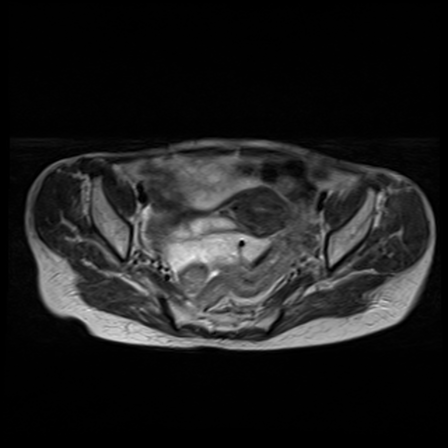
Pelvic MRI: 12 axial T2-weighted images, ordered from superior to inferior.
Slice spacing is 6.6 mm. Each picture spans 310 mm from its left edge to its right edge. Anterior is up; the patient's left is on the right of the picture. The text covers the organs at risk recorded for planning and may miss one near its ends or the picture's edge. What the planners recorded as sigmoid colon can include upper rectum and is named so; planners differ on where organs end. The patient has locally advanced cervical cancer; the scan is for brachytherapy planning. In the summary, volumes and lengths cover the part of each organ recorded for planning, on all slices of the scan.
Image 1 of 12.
This image is taken about 4.5 cm cranial to the center of the femoral heads. This slice includes the upper rectum/sigmoid colon. The upper rectum/sigmoid colon is seen across the midline.
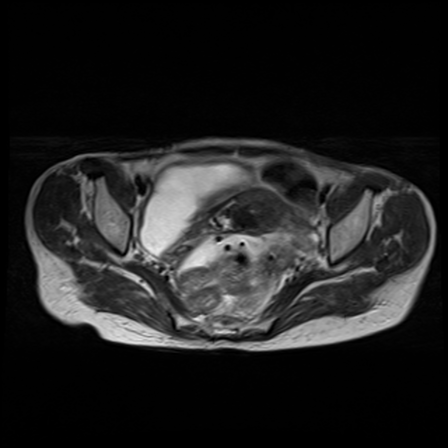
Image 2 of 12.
This image is taken about 4 cm cranial to the center of the femoral heads. This slice includes the urinary bladder and the upper rectum/sigmoid colon. The upper rectum/sigmoid colon lies across the midline.
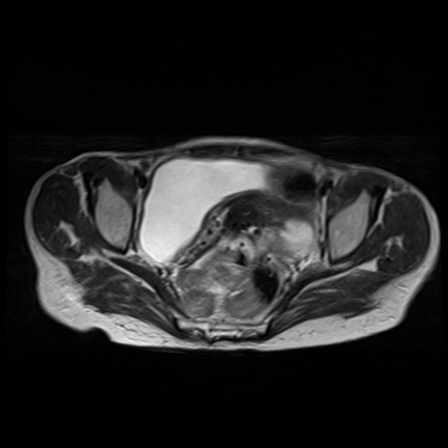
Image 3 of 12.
This image is taken about 3 cm cranial to the center of the femoral heads. Organs at risk on this slice: the urinary bladder and the rectum. This slice cuts the urinary bladder in two places.
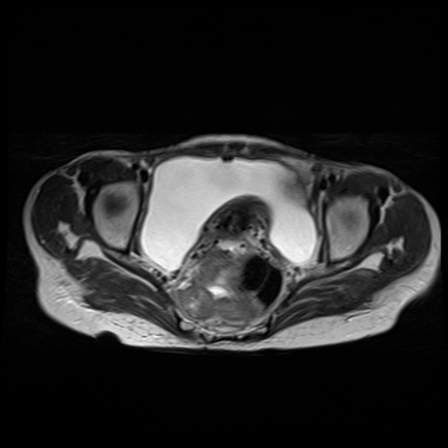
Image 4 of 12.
This image is taken about 2.5 cm cranial to the center of the femoral heads. This slice includes the urinary bladder and the rectum. The urinary bladder is 124 x 81 mm in width and depth on this image.
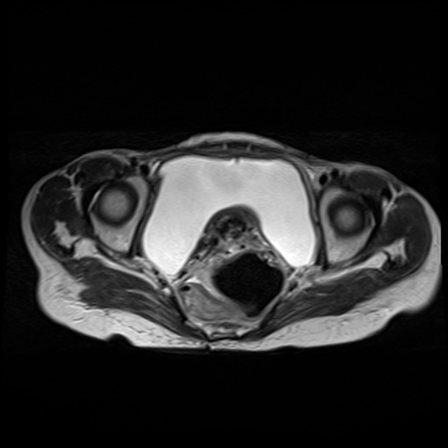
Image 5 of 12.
This image is taken about 2 cm above the center of the femoral heads. Organs at risk on this image: the urinary bladder, the rectum and both femoral heads.
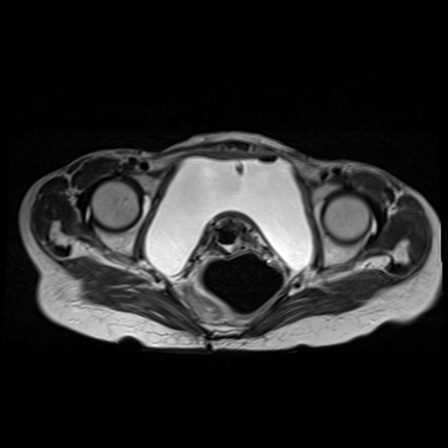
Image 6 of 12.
The slice passes about 1 cm above the center of the femoral heads. Organs at risk on this image: the urinary bladder, the rectum and both femoral heads.
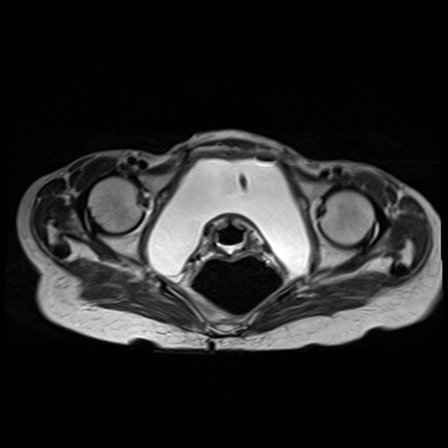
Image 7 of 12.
Level: near the center of the femoral heads. Organs at risk on this slice: the urinary bladder, the rectum and both femoral heads. The urinary bladder measures 118 x 86 mm (width x depth).
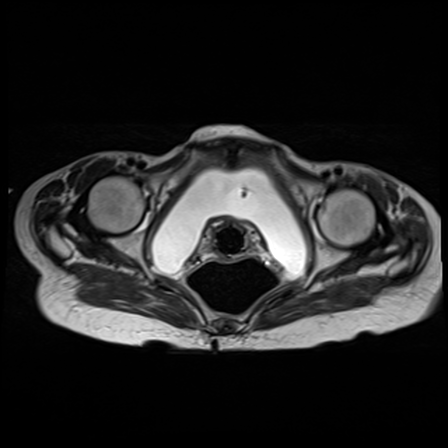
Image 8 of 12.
This image is taken near the center of the femoral heads. Organs at risk on this slice: the urinary bladder, the rectum and both femoral heads. A gap of 5 mm separates the urinary bladder from the rectum on this image.
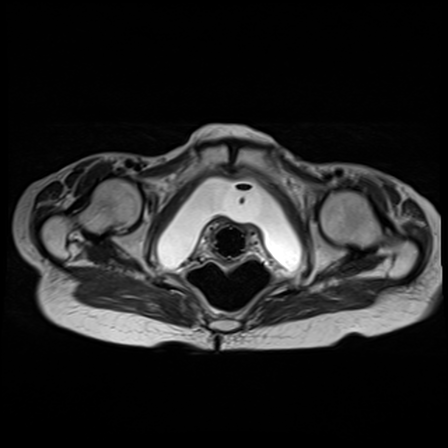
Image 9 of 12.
The slice passes about 1 cm caudal to the center of the femoral heads. This slice includes the urinary bladder and the rectum. The urinary bladder is 115 x 78 mm in width and depth on this image.
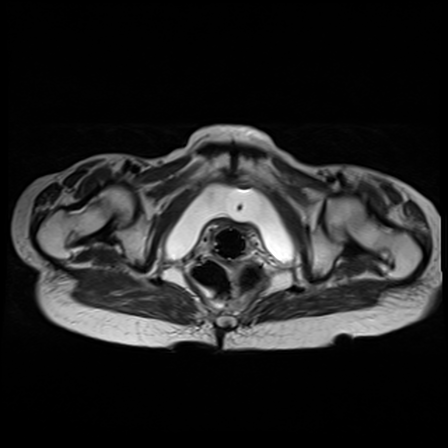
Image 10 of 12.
The slice passes about 1.5 cm caudal to the center of the femoral heads. Organs at risk on this image: the urinary bladder and the rectum. The rectum is 58 x 42 mm in width and depth here.
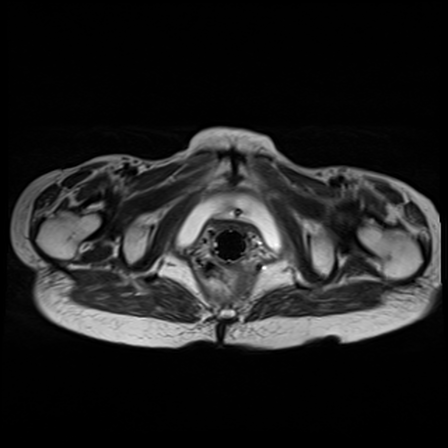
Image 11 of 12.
Level: about 2 cm below the center of the femoral heads. Organs at risk on this image: the urinary bladder and the rectum.
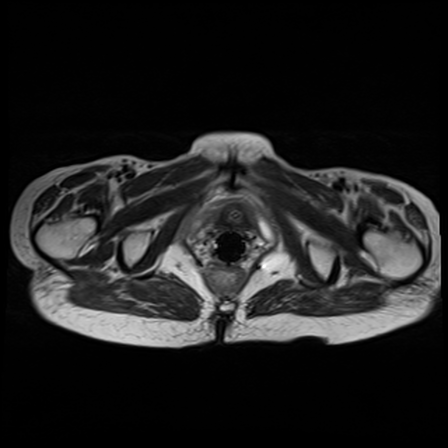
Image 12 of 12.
Level: about 3 cm below the center of the femoral heads. This slice includes the urinary bladder.
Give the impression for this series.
Urinary bladder, as recorded: about 334 mL, 7.3 cm tall. The recorded part of the rectum is 5.9 cm tall, about 127 mL. The recorded part of the upper rectum/sigmoid colon is 1.3 cm tall, about 28 mL. The rectum is deepest on image 3 (54 mm front to back). The femoral heads are widest near image 8.